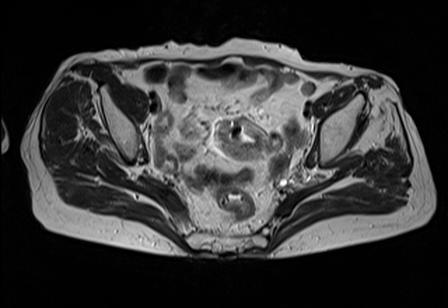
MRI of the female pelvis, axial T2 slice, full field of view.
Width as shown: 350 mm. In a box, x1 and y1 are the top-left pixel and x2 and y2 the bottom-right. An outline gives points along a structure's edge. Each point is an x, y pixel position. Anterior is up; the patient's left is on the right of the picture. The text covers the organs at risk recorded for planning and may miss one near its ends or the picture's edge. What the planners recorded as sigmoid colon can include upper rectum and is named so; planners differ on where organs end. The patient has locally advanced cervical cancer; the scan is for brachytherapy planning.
The slice passes about 4 cm cranial to the center of the femoral heads. The upper rectum/sigmoid colon is seen across the midline.
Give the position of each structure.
The upper rectum/sigmoid colon occupies outline 198,165 226,174 245,167 251,171 248,179 235,184 238,189 247,191 254,198 254,210 245,220 238,220 234,212 224,212 217,206 219,185 203,189 192,189 188,185 188,179 195,174.